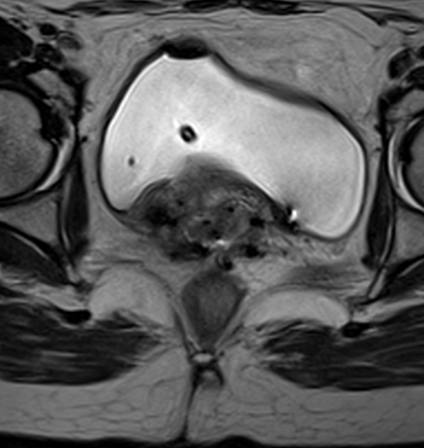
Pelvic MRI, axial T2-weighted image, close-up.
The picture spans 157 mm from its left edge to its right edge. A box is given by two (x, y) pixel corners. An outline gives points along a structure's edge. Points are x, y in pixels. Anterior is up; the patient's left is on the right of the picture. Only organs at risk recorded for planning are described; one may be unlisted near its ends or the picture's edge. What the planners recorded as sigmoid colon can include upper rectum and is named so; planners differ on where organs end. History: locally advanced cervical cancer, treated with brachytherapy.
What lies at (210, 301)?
Rectum.
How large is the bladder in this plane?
The bladder is 101 x 75 mm in width and depth on this image.
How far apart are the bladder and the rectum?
A gap of 29 mm separates the bladder from the rectum on this image.
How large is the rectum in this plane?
The rectum measures 22 x 27 mm (width x depth).
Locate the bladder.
Outline (171, 36) (197, 38) (250, 80) (316, 98) (347, 115) (365, 151) (365, 180) (345, 233) (310, 235) (239, 173) (177, 177) (124, 208) (107, 202) (96, 164) (100, 115) (135, 60).